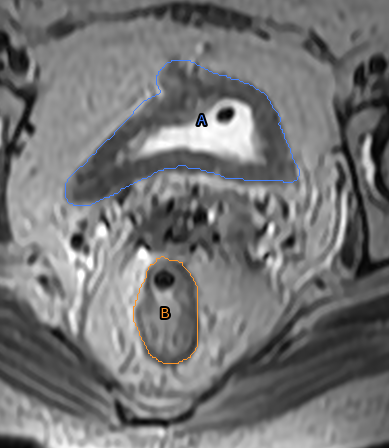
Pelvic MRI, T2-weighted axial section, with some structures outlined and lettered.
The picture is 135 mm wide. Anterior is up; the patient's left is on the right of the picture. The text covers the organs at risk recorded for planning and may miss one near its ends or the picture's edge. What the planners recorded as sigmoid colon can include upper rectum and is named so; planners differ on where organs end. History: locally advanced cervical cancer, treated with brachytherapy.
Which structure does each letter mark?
A: urinary bladder
B: rectum